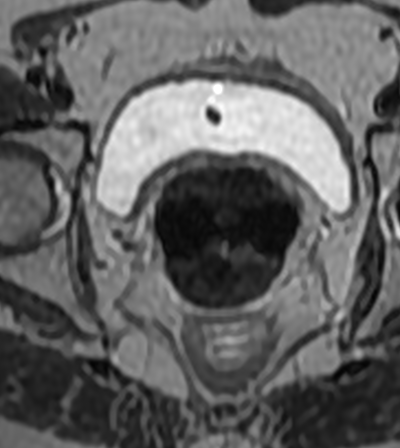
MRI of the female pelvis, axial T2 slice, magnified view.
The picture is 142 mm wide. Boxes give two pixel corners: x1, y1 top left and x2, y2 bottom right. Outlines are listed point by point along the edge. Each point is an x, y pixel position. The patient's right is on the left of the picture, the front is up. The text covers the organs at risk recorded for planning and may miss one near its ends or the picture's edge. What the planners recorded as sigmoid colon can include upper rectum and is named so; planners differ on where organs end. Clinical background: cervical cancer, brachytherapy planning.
Organs at risk on this slice: the bladder and the rectum. The bladder measures 94 x 56 mm (width x depth). The rectum measures 34 x 29 mm (width x depth).
The bladder is seen at box x1=94 y1=59 x2=357 y2=217.
The rectum lies at box x1=180 y1=312 x2=274 y2=392.